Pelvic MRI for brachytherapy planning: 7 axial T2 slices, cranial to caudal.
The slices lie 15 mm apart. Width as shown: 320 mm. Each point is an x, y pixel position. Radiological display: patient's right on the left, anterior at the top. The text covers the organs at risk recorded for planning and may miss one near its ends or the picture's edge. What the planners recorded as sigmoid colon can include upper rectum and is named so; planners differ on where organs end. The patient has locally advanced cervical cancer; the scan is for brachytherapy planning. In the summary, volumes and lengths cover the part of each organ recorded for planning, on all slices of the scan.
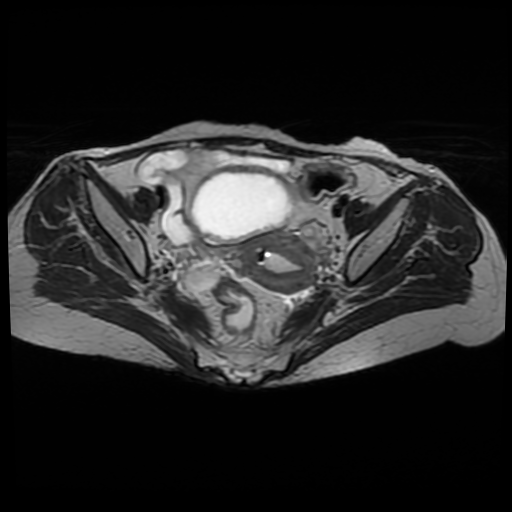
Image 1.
The slice passes about 4.5 cm cranial to the center of the femoral heads. Points: bladder (232, 203), upper rectum/sigmoid (239, 316). The upper rectum/sigmoid lies to the patient's right of the midline.
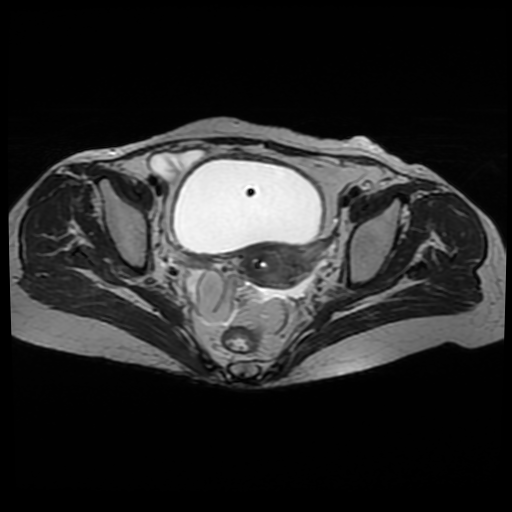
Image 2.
This image is taken about 3 cm above the center of the femoral heads. Points: bladder (230, 201), rectum (244, 340). The bladder measures 9.8 x 6.5 cm (width x depth).
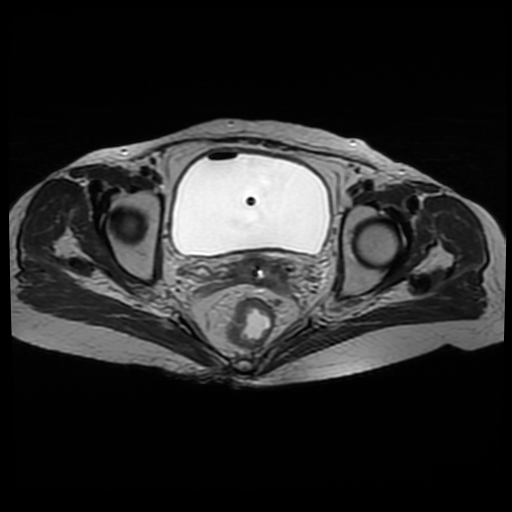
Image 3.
This image is taken about 1.5 cm cranial to the center of the femoral heads. Points: bladder (275, 202), rectum (253, 321), right femoral head (127, 225), left femoral head (377, 243). The bladder measures 10.0 x 6.8 cm (width x depth). The bladder and the rectum lie 30 mm apart at their closest.
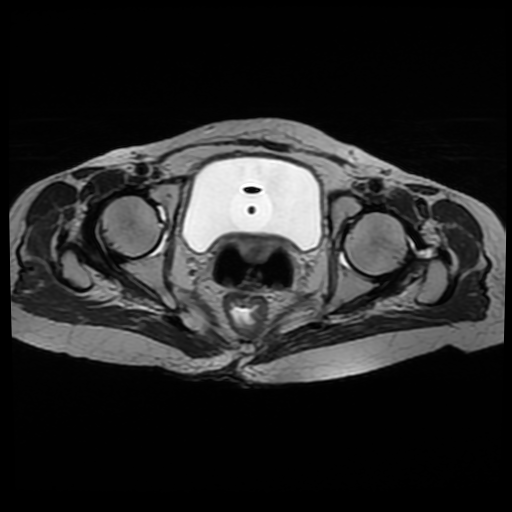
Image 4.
The slice passes near the center of the femoral heads. Points: bladder (238, 193), rectum (247, 315), right femoral head (130, 226), left femoral head (375, 244).
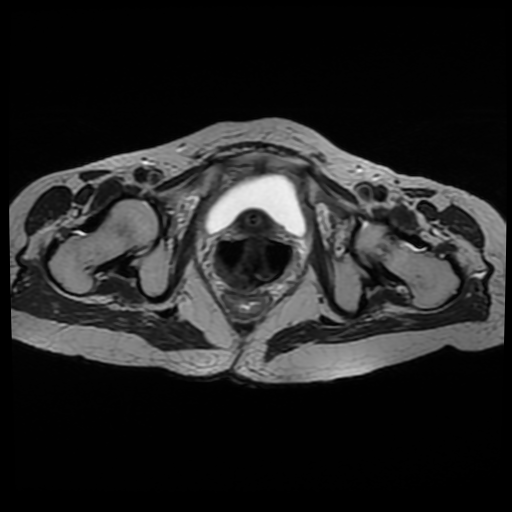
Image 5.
The slice passes about 1.5 cm caudal to the center of the femoral heads. Points: bladder (279, 198), rectum (245, 307).
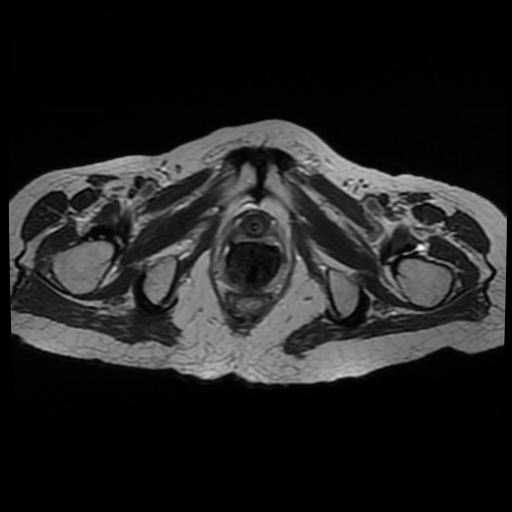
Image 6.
This image is taken about 3 cm below the center of the femoral heads. Points: rectum (247, 307).
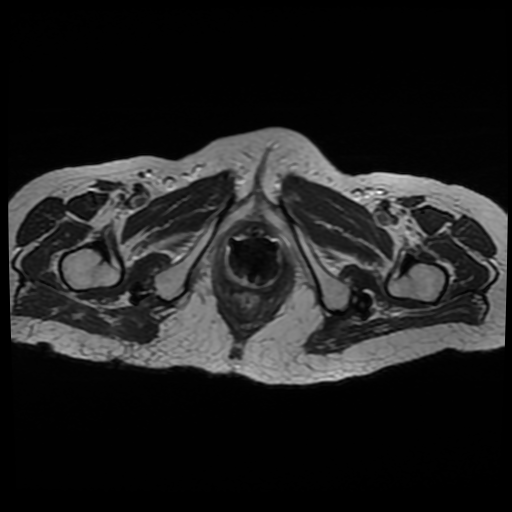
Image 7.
The slice passes about 4.5 cm caudal to the center of the femoral heads. Points: rectum (247, 304).
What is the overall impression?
- The bladder takes up about 288 mL and is 7.8 cm tall as recorded.
- Rectum, recorded part: about 44 mL over 9.0 cm.
- Upper rectum/sigmoid, recorded part: about 14 mL over 2.4 cm in height.
- The rectum is deepest on image 3 (32 mm front to back).
- The femoral heads are widest near image 4.